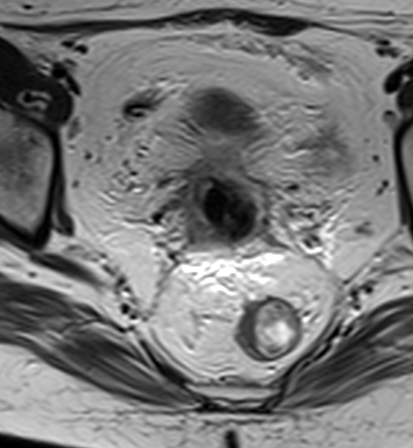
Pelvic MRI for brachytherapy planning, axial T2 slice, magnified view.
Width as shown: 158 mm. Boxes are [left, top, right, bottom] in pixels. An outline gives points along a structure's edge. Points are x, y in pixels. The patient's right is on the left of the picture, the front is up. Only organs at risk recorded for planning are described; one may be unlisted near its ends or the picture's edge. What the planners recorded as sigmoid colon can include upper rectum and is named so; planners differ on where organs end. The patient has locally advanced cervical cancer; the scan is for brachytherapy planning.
The rectum measures 27 x 26 mm (width x depth). A gap of 50 mm separates the urinary bladder from the rectum on this image. The urinary bladder appears as two separate parts on this slice.
[{"name": "urinary bladder (part 1)", "at": "box [119, 78, 182, 121]"}, {"name": "urinary bladder (part 2)", "at": "box [311, 131, 349, 171]"}, {"name": "rectum", "at": "box [233, 295, 302, 360]"}]